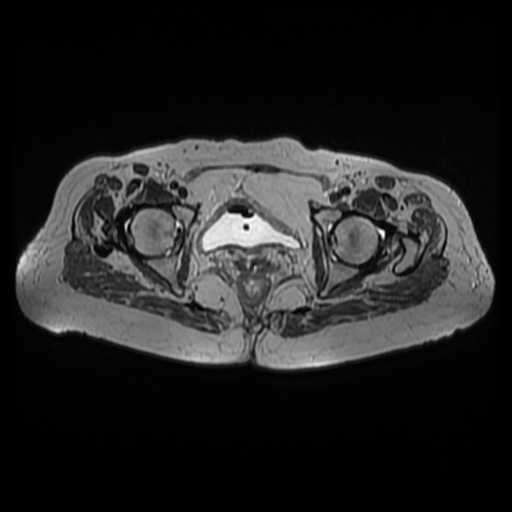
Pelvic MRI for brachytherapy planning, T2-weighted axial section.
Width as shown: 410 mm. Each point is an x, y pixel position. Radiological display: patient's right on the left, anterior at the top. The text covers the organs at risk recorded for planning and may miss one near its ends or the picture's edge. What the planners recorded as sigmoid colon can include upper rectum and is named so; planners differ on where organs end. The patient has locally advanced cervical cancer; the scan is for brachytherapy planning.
This image is taken near the center of the femoral heads. The urinary bladder is 84 x 46 mm in width and depth on this image. A gap of 21 mm separates the urinary bladder from the rectum on this image. On this section the femoral heads are 42 mm (right) and 41 mm (left) across.
The urinary bladder lies at (243, 223).
The rectum lies at (252, 290).
The right femoral head lies at (153, 229).
The left femoral head lies at (354, 239).